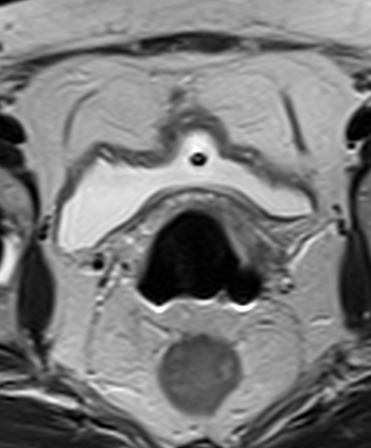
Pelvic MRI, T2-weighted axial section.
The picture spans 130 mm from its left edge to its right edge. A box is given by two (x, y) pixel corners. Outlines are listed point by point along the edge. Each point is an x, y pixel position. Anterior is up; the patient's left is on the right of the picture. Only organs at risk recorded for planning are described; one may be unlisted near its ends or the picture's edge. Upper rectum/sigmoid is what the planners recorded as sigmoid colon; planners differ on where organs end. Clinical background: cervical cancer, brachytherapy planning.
The bladder is 9.2 x 5.7 cm in width and depth on this image. The rectum measures 3.1 x 3.0 cm (width x depth).
The bladder lies at outline (179, 92) (189, 92) (235, 148) (307, 189) (317, 207) (304, 220) (285, 220) (214, 189) (182, 189) (132, 214) (92, 248) (64, 251) (57, 245) (57, 210) (70, 170) (98, 142) (157, 151) (164, 142) (160, 123).
The rectum occupies outline (198, 335) (226, 342) (242, 360) (235, 388) (210, 417) (192, 417) (179, 410) (157, 385) (157, 370) (167, 351) (176, 342).